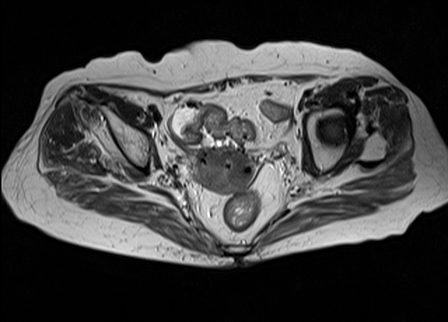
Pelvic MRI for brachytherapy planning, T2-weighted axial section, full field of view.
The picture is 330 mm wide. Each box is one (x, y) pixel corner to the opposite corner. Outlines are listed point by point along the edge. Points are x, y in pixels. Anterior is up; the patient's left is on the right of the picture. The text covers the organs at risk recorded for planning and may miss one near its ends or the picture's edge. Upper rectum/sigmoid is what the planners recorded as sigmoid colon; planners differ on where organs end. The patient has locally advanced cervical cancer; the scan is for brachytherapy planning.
Level: about 2 cm above the center of the femoral heads. This slice includes the rectum and the left femoral head.
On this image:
- Rectum: outline 245,192 258,195 258,213 245,230 234,231 226,224 226,207 231,199
- Left femoral head: outline 331,119 335,119 342,128 342,135 335,140 326,140 322,136 322,126